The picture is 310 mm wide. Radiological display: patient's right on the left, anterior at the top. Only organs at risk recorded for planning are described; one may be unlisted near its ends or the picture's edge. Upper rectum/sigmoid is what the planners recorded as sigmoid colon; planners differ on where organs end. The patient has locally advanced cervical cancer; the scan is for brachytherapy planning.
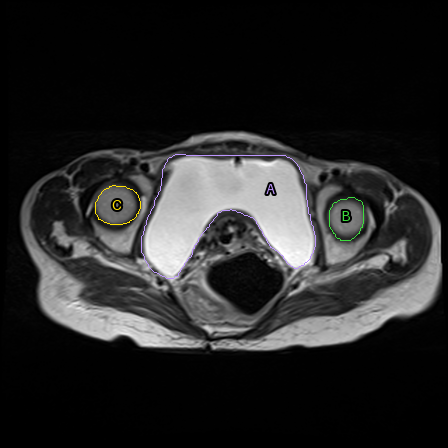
Pelvic MRI for brachytherapy planning, T2-weighted axial section, with some structures outlined and lettered.
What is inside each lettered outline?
A: bladder
B: left femoral head
C: right femoral head
Level: about 1.5 cm above the center of the femoral heads. A gap of 6 mm separates the bladder from the rectum on this image.